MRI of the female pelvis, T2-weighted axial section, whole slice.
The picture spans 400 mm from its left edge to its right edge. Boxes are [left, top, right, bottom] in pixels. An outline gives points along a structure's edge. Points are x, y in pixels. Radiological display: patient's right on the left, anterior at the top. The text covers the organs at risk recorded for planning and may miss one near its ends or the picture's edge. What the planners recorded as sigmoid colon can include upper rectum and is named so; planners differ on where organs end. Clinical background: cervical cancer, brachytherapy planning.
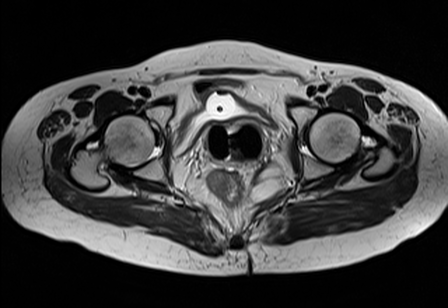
This image is taken about 1 cm below the center of the femoral heads. Organs at risk on this slice: the bladder, the rectum and the left femoral head. The rectum is 3.5 x 3.5 cm in width and depth here. The bladder and the rectum lie 26 mm apart at their closest.
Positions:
- Bladder: outline 196,80 240,80 242,83 240,87 230,88 268,115 277,126 272,129 256,119 245,116 212,121 188,151 175,156 172,153 172,144 181,121 199,105 192,93 192,86
- Rectum: box [206, 168, 244, 206]
- Left femoral head: box [311, 113, 360, 163]